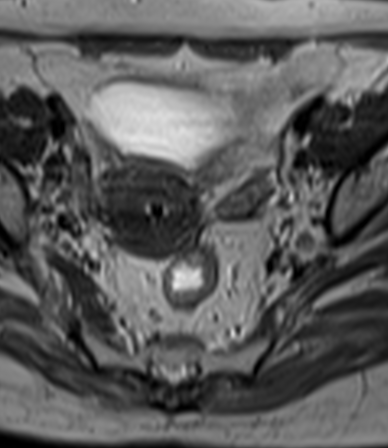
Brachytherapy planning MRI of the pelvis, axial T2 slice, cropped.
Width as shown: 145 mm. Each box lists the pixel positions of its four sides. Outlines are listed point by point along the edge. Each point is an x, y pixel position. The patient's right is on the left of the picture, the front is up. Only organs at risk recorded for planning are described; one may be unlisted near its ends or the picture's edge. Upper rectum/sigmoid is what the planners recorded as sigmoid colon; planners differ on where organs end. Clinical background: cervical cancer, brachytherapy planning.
Organs at risk on this image: the bladder and the rectum. The bladder measures 5.9 x 3.5 cm (width x depth). The rectum measures 2.1 x 2.2 cm (width x depth).
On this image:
- Bladder: outline (128, 76) (209, 96) (242, 131) (242, 141) (200, 167) (115, 151) (92, 128) (89, 102) (105, 82)
- Rectum: outline (190, 252) (203, 252) (216, 265) (216, 281) (196, 304) (190, 307) (174, 307) (164, 294) (164, 278) (167, 271)